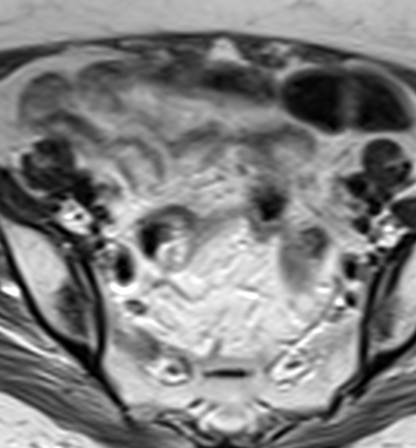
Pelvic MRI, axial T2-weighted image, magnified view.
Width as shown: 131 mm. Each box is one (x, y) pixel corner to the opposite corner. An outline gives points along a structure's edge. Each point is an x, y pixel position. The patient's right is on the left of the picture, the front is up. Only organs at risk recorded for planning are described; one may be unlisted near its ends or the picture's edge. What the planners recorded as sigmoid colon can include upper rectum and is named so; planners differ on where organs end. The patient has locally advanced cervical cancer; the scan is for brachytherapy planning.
The upper rectum/sigmoid colon is seen to the patient's left of the midline.
The upper rectum/sigmoid colon occupies box (244, 184) to (325, 287).